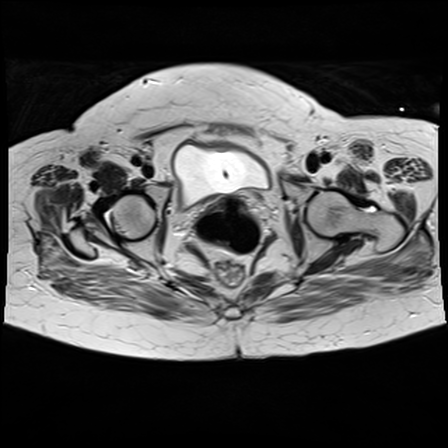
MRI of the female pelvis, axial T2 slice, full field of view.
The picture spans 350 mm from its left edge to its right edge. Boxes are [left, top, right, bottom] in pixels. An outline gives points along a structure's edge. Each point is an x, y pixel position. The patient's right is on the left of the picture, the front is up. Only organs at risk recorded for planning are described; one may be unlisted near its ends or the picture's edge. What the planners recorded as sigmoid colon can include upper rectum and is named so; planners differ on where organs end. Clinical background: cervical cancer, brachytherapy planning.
The slice passes about 0.5 cm caudal to the center of the femoral heads. Organs at risk on this slice: the urinary bladder, the rectum and the right femoral head. The urinary bladder measures 7.9 x 5.5 cm (width x depth). The rectum is 2.3 x 1.9 cm in width and depth here. A gap of 49 mm separates the urinary bladder from the rectum on this image.
Urinary bladder: outline 191,140 235,143 245,147 263,161 270,174 270,185 244,188 228,195 213,195 188,209 181,207 178,177 172,170 172,154 177,144.
Rectum: outline 220,263 224,265 226,263 235,263 242,266 244,276 241,282 235,286 230,286 224,283 216,269 217,265.
Right femoral head: outline 128,195 144,199 154,213 151,228 137,237 122,237 112,226 112,210.